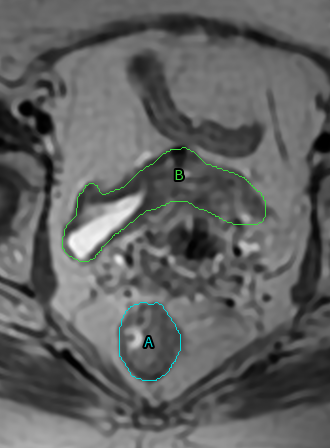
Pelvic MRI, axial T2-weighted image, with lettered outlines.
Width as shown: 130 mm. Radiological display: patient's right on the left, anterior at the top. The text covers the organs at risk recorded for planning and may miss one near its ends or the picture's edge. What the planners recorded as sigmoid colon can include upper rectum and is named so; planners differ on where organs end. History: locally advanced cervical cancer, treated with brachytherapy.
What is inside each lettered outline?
A: rectum
B: bladder
The bladder and the rectum lie 24 mm apart at their closest.